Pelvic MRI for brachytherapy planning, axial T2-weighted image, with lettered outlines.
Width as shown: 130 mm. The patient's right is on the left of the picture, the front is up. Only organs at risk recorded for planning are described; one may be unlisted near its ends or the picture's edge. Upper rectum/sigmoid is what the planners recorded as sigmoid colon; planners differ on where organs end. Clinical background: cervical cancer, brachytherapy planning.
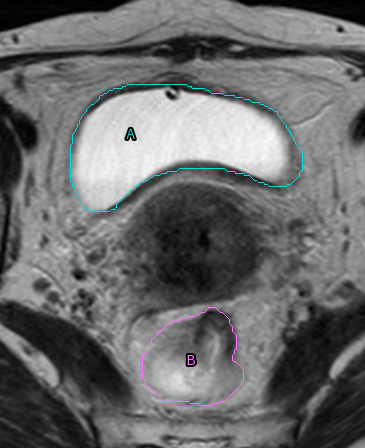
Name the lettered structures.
A: bladder
B: rectum
The bladder is 83 x 46 mm in width and depth on this image. The rectum measures 36 x 35 mm (width x depth).